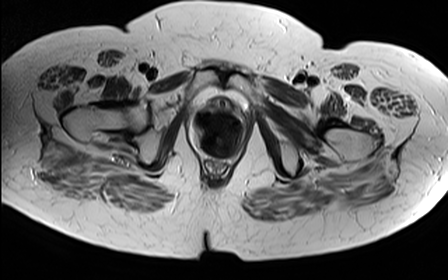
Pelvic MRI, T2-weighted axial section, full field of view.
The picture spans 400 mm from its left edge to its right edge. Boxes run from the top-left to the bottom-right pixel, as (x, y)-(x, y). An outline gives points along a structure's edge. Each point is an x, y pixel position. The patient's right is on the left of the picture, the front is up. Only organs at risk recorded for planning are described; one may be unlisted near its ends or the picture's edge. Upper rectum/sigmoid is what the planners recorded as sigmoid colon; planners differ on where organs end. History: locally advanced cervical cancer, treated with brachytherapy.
The slice passes about 2.5 cm below the center of the femoral heads. Organs at risk on this image: the rectum. The rectum is 2.0 x 1.4 cm in width and depth here.
Structures:
- Rectum: outline (207, 160) (212, 163) (223, 163) (226, 165) (226, 168) (219, 174) (212, 174) (205, 165) (205, 163)